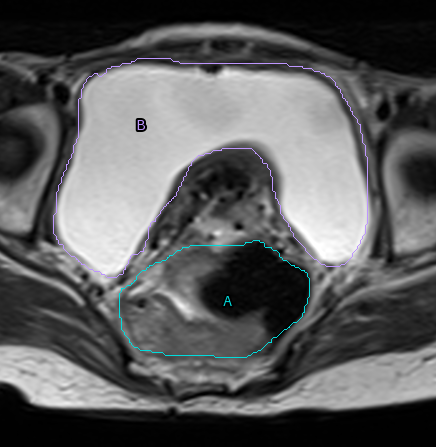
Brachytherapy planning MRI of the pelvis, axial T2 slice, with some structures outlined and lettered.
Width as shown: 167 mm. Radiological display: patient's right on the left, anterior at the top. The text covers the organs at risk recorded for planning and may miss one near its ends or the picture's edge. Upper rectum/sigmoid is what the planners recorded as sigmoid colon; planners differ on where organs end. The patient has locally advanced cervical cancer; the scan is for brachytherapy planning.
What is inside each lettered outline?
A: rectum
B: bladder